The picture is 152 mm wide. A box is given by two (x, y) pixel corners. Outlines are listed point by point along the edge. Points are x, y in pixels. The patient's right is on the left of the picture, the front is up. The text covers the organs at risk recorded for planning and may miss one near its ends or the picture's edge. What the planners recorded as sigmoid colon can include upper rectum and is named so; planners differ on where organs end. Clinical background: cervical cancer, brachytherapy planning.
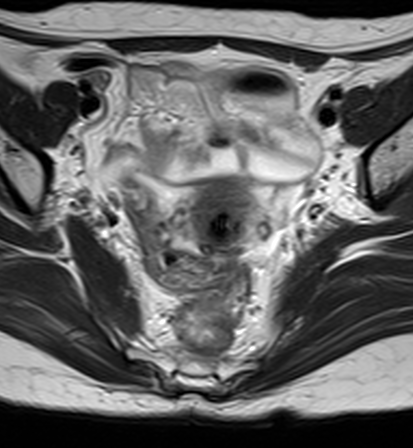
Pelvic MRI, axial T2 slice, magnified view.
The upper rectum/sigmoid colon lies across the midline.
Upper rectum/sigmoid colon: outline (126, 182) (137, 184) (158, 206) (176, 247) (184, 256) (217, 266) (249, 266) (247, 307) (236, 327) (234, 342) (221, 355) (189, 349) (171, 333) (169, 314) (182, 301) (217, 290) (208, 286) (167, 286) (145, 269) (139, 243) (115, 204) (115, 193).